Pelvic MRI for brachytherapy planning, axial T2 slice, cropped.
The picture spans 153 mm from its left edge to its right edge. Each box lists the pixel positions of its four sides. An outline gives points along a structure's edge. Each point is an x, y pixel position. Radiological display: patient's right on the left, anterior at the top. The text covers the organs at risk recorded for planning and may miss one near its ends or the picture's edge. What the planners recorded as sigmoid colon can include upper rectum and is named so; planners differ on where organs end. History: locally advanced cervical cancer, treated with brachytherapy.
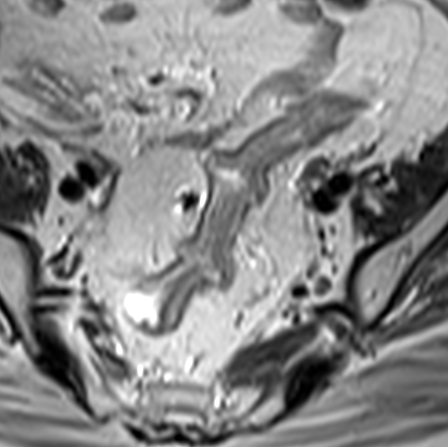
The upper rectum/sigmoid colon is seen across the midline.
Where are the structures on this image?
The upper rectum/sigmoid colon occupies outline (311, 96) (344, 100) (352, 111) (279, 169) (257, 209) (249, 235) (235, 253) (231, 275) (198, 293) (165, 333) (133, 330) (122, 315) (125, 293) (162, 268) (198, 231) (213, 206) (206, 184) (206, 162) (217, 151) (242, 147) (290, 107).